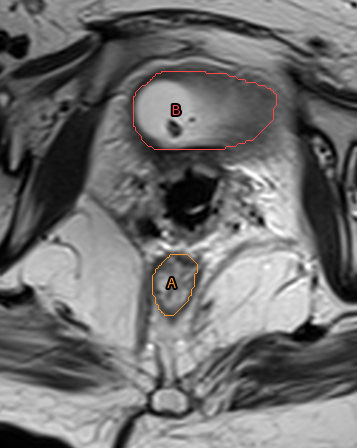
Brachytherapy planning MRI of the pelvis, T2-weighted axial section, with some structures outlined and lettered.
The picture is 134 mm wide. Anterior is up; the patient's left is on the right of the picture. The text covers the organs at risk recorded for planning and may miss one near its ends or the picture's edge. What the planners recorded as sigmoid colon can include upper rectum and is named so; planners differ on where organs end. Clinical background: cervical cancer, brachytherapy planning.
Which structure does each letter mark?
A: rectum
B: urinary bladder
The urinary bladder is 54 x 30 mm in width and depth on this image. The rectum is 17 x 23 mm in width and depth here.